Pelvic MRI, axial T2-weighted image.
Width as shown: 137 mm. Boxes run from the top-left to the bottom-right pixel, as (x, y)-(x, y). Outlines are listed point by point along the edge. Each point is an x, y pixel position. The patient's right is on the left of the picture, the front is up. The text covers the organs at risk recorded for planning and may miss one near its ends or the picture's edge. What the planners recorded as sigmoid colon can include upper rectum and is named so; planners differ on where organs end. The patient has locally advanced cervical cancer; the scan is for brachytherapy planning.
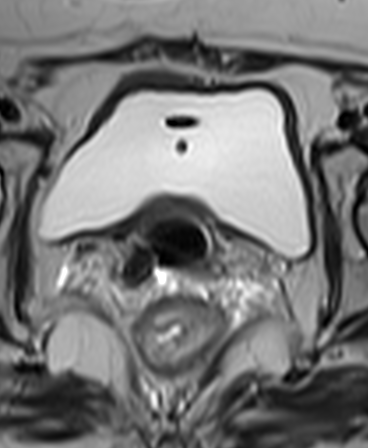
The urinary bladder measures 104 x 72 mm (width x depth). A gap of 26 mm separates the urinary bladder from the rectum on this image.
The urinary bladder occupies outline (163, 68) (213, 79) (269, 79) (294, 100) (315, 213) (315, 244) (304, 258) (283, 258) (241, 237) (202, 206) (174, 195) (156, 195) (135, 213) (72, 237) (47, 241) (40, 234) (40, 216) (61, 160) (110, 93) (132, 72).
The rectum is seen at outline (160, 297) (199, 297) (223, 311) (223, 329) (177, 371) (153, 371) (139, 354) (139, 322).